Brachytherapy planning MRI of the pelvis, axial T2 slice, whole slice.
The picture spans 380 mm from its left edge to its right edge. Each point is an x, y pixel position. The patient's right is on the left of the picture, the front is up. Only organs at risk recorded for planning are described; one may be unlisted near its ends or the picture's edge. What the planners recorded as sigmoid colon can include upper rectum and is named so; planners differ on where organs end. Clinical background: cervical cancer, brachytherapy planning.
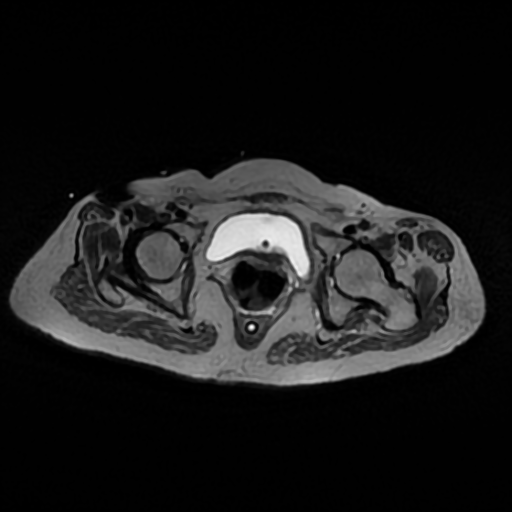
Level: about 0.5 cm caudal to the center of the femoral heads. The bladder measures 8.1 x 5.3 cm (width x depth). The rectum is 2.4 x 1.7 cm in width and depth here. The bladder and the rectum lie 35 mm apart at their closest.
The bladder lies at (256, 232).
The rectum lies at (252, 325).
Right femoral head: (158, 255).